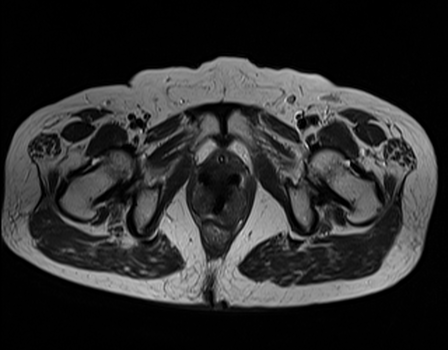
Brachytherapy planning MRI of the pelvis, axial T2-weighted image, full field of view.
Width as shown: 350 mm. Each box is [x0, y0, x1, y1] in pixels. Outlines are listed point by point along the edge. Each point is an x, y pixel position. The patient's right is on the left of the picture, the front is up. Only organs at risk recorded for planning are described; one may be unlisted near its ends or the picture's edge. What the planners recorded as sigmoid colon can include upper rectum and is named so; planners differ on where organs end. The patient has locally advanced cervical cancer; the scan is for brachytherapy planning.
Level: about 1.5 cm caudal to the center of the femoral heads. The rectum measures 2.4 x 2.0 cm (width x depth).
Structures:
- Rectum: outline 206,221 216,223 228,234 228,240 223,245 210,245 199,234